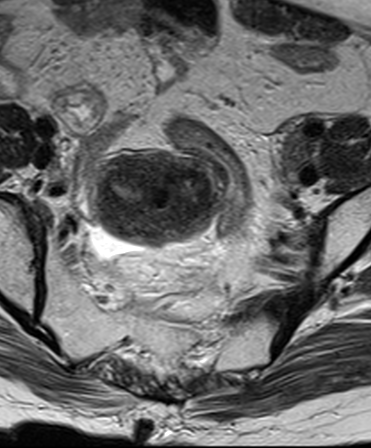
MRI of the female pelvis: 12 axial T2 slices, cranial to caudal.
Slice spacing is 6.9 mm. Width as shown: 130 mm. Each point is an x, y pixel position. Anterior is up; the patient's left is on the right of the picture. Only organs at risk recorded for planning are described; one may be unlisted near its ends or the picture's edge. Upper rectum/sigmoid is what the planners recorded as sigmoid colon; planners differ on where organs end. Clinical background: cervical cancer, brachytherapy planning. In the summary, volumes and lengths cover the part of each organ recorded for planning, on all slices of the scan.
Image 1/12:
Points: upper rectum/sigmoid (186, 132).
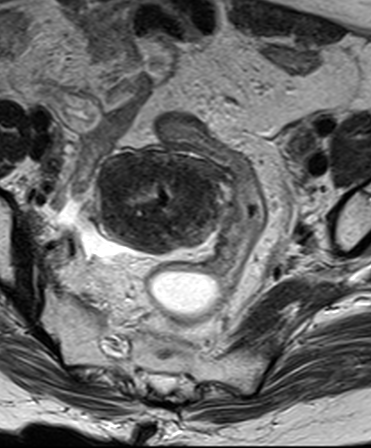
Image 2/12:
Points: upper rectum/sigmoid (202, 286). The upper rectum/sigmoid lies across the midline.
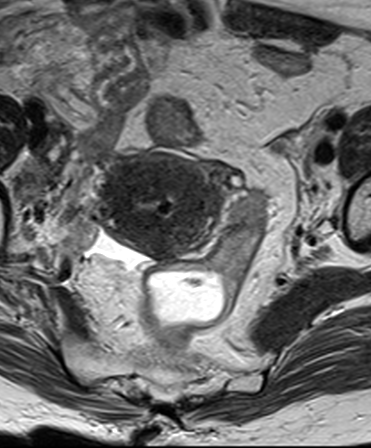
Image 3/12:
Points: upper rectum/sigmoid (179, 300). The upper rectum/sigmoid lies across the midline.
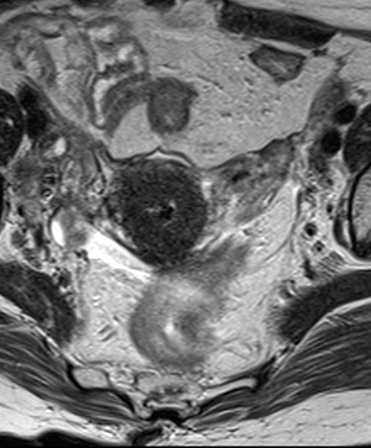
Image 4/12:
Points: upper rectum/sigmoid (174, 322). The upper rectum/sigmoid is seen across the midline.
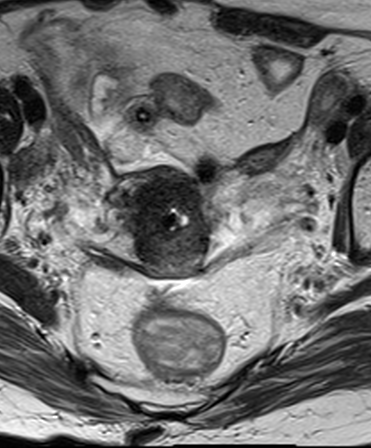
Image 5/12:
Points: urinary bladder (140, 115), rectum (175, 343). The urinary bladder is 12 x 9 mm in width and depth on this image. The rectum measures 33 x 24 mm (width x depth).
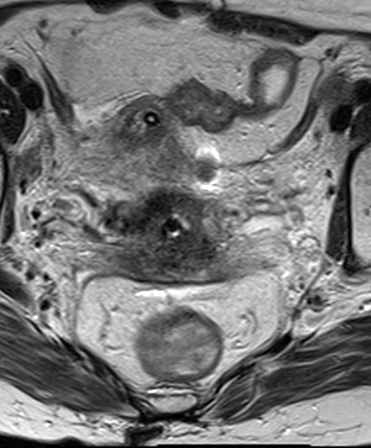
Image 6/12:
Points: urinary bladder (147, 124), rectum (181, 343). The rectum is 28 x 25 mm in width and depth here.
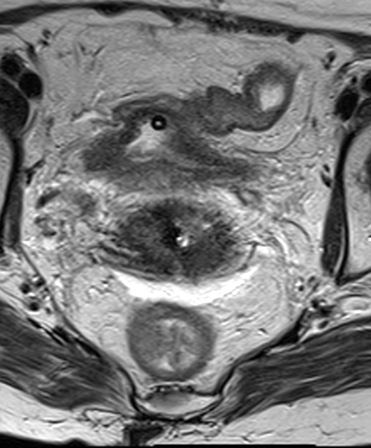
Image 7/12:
Points: urinary bladder (157, 140), rectum (163, 340). The rectum is 31 x 26 mm in width and depth here. A gap of 42 mm separates the urinary bladder from the rectum on this image.
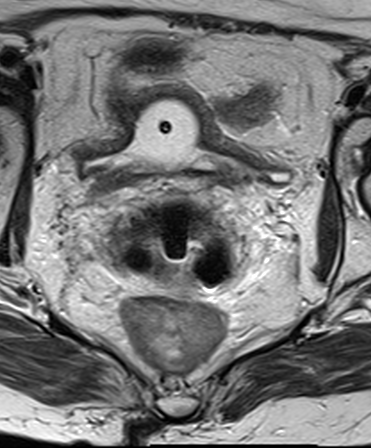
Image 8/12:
Points: urinary bladder (156, 120), rectum (179, 336).
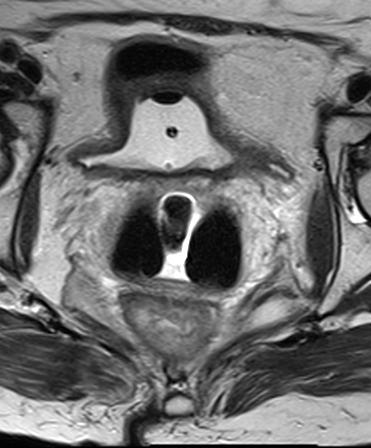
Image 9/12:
Points: urinary bladder (161, 116), rectum (177, 327). A gap of 41 mm separates the urinary bladder from the rectum on this image.
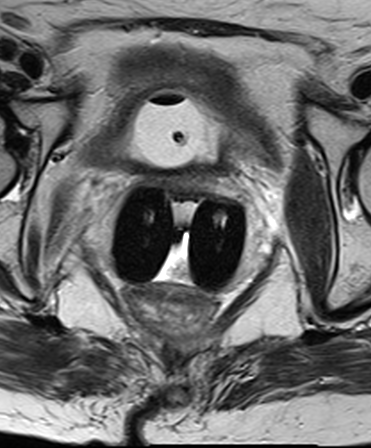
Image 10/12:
Points: urinary bladder (181, 109), rectum (175, 315). The rectum is 33 x 19 mm in width and depth here.
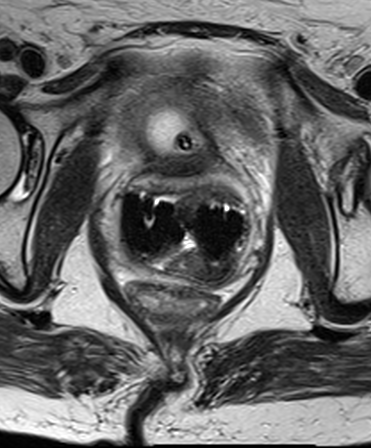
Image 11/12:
Points: urinary bladder (166, 120), rectum (175, 302). The urinary bladder is 51 x 28 mm in width and depth on this image. The rectum is 34 x 13 mm in width and depth here.
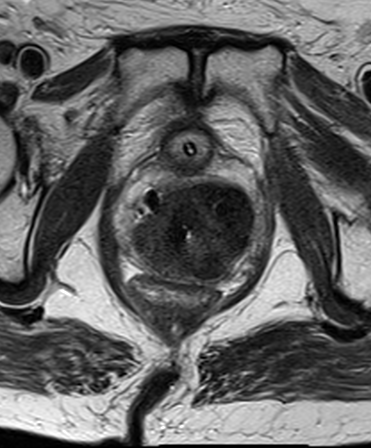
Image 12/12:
Points: rectum (157, 291). The rectum measures 32 x 12 mm (width x depth).
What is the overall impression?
The urinary bladder takes up about 64 mL and is 4.8 cm tall as recorded. Rectum, recorded part: about 31 mL over 5.9 cm. Upper rectum/sigmoid, recorded part: about 27 mL over 2.8 cm in height. The rectum is deepest on image 8 (28 mm front to back).